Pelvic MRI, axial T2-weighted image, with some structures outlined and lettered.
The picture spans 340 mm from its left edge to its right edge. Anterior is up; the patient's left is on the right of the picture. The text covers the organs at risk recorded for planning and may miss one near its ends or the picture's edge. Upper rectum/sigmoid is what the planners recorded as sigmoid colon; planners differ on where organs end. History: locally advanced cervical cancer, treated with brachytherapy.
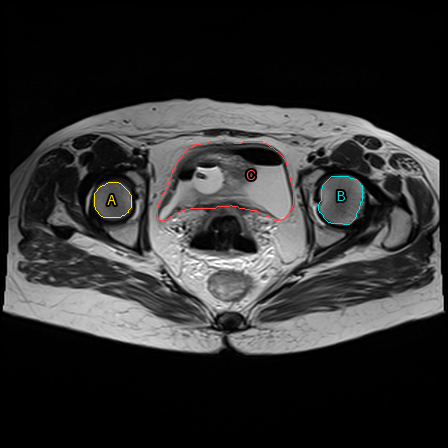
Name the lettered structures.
A: right femoral head
B: left femoral head
C: urinary bladder
This image is taken near the widest part of the femoral heads.